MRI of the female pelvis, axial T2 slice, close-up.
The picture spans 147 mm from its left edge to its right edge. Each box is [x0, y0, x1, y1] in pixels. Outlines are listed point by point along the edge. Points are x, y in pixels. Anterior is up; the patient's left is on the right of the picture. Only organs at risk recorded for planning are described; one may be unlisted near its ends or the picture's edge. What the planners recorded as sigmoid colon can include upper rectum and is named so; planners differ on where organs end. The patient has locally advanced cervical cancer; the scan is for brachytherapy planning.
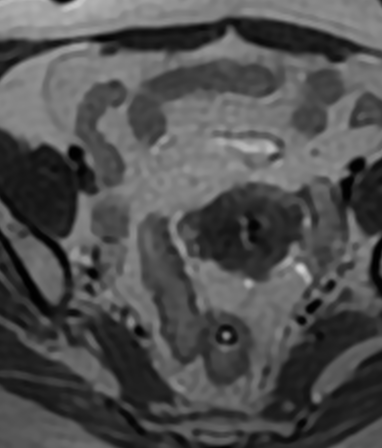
This slice includes the upper rectum/sigmoid colon.
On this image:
- Upper rectum/sigmoid colon: outline 149,212 170,225 194,302 237,316 251,335 247,367 231,383 216,381 204,369 202,353 180,359 159,333 159,312 153,292 141,282 135,241